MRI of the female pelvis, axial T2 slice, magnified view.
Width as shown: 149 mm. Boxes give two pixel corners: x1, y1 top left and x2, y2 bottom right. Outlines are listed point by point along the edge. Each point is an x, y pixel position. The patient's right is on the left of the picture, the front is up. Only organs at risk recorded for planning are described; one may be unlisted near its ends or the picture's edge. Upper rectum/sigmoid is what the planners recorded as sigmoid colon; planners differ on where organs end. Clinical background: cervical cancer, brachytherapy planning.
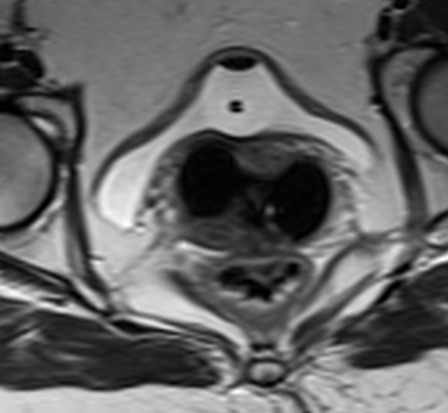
Organs at risk on this slice: the bladder and the rectum. The rectum measures 47 x 31 mm (width x depth).
[{"name": "bladder", "at": "outline 221,48 252,48 271,57 305,100 373,141 373,169 346,169 305,131 228,135 203,128 156,162 135,225 119,228 100,218 91,190 116,144 175,110 206,57"}, {"name": "rectum", "at": "outline 181,246 215,259 296,252 311,268 311,290 290,318 259,336 221,315 190,283 172,259"}]